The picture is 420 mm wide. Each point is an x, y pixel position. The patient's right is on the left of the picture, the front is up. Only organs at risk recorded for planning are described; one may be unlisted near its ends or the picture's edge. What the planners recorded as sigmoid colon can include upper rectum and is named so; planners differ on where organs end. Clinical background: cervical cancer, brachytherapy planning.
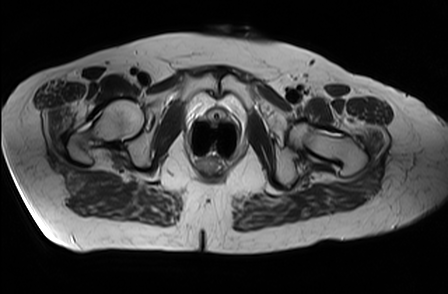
Pelvic MRI for brachytherapy planning, T2-weighted axial section, whole slice.
This image is taken about 1.5 cm caudal to the center of the femoral heads. Organs at risk on this slice: the rectum. The rectum is 2.4 x 1.4 cm in width and depth here.
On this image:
- Rectum: (210, 165)